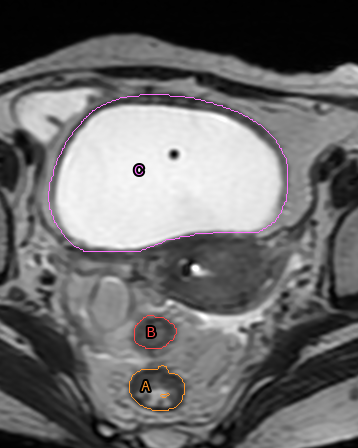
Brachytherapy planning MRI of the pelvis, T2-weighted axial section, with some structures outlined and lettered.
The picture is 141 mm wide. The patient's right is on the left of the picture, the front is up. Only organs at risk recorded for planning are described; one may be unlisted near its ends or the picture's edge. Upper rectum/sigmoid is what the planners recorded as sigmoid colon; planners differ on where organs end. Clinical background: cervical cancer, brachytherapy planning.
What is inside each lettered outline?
A: rectum
B: upper rectum/sigmoid colon
C: urinary bladder
The rectum measures 2.2 x 1.8 cm (width x depth). The upper rectum/sigmoid colon lies to the patient's right of the midline.